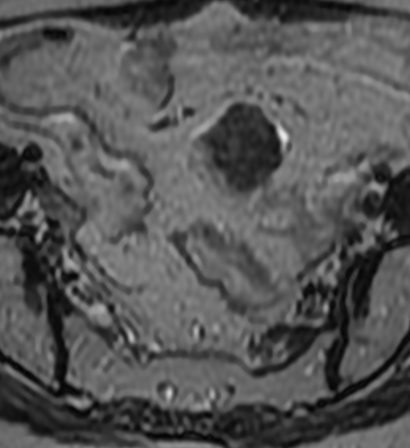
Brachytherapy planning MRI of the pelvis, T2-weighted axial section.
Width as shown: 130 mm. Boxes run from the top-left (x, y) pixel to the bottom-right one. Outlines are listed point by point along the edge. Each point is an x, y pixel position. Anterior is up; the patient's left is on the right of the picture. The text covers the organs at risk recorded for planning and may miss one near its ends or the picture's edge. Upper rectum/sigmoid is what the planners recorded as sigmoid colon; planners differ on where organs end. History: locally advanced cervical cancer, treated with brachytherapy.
This slice includes the upper rectum/sigmoid colon.
The upper rectum/sigmoid colon is seen at box (174, 223) to (275, 311).